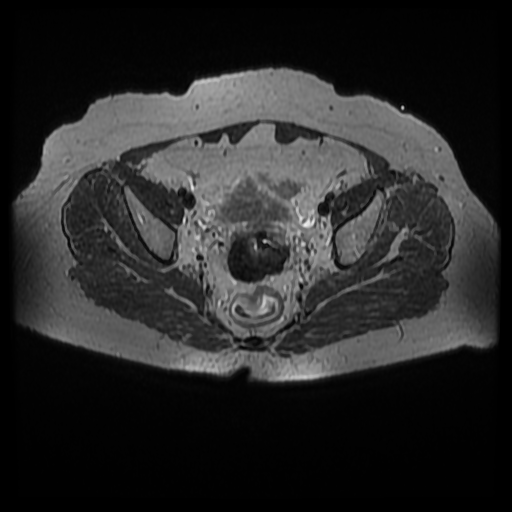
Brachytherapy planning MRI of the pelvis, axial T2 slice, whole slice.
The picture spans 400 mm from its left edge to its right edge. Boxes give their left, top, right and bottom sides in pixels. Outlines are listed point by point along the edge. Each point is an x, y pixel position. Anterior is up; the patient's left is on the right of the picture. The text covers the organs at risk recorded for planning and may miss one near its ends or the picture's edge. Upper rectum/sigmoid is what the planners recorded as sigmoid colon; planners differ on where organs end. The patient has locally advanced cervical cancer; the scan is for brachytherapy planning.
Level: about 3 cm above the center of the femoral heads.
Urinary bladder: outline (245, 179) (252, 180) (264, 196) (286, 207) (288, 219) (227, 219) (222, 208) (234, 188).
The rectum occupies outline (258, 283) (279, 294) (283, 300) (283, 314) (264, 326) (243, 326) (228, 314) (228, 303) (236, 292) (254, 294).